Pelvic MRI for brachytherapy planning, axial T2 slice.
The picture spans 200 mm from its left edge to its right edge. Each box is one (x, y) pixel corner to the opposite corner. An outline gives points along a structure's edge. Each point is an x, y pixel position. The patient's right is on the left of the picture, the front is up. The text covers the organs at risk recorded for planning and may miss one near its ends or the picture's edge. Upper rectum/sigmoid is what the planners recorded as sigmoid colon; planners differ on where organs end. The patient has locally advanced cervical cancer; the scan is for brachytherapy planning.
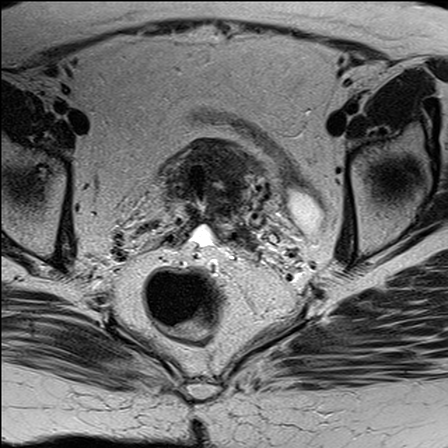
This image is taken about 2 cm cranial to the center of the femoral heads. This slice includes the bladder and the rectum. The rectum measures 3.6 x 3.4 cm (width x depth).
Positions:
- Bladder: outline 200,108 210,108 254,125 273,139 289,154 293,163 314,186 321,199 324,207 324,235 321,241 305,241 289,221 283,202 280,170 272,157 235,130 216,125 191,123 186,118 188,114
- Rectum: outline 160,266 198,268 207,272 219,286 223,308 219,325 209,339 179,340 149,321 143,307 143,287 153,270